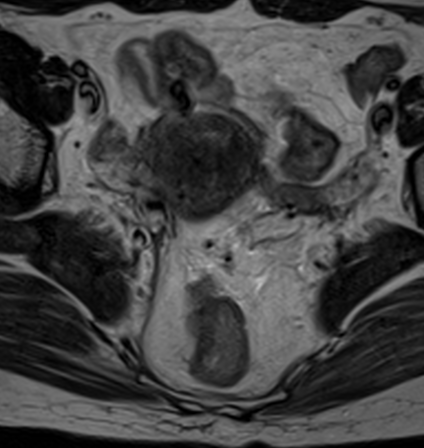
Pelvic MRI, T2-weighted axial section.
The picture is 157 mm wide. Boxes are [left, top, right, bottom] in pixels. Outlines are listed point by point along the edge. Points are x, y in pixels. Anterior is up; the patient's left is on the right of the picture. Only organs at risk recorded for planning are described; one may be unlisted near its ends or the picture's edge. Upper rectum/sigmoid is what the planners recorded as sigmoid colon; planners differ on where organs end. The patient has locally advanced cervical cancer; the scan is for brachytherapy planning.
Organs at risk on this slice: the rectum. The rectum measures 25 x 43 mm (width x depth).
Positions:
- Rectum: box [188, 272, 253, 386]